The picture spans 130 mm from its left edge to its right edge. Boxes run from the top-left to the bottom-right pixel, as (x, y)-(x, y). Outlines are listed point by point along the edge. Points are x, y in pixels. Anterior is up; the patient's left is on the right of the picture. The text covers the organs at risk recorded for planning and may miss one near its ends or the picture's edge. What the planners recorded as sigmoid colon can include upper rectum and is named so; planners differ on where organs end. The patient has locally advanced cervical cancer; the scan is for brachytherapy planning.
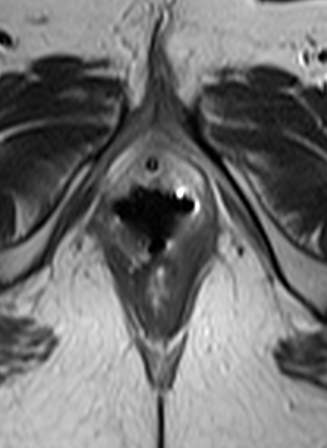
MRI of the female pelvis, axial T2 slice, magnified view.
The rectum is 20 x 29 mm in width and depth here.
Rectum: box (139, 261)-(188, 333).